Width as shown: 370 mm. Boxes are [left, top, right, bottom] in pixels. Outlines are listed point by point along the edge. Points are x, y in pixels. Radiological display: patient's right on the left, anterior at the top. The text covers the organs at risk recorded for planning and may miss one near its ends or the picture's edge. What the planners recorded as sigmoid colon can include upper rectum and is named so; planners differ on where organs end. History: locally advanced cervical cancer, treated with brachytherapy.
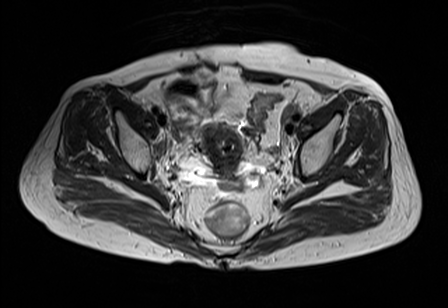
MRI of the female pelvis, axial T2-weighted image, whole slice.
The slice passes about 3.5 cm cranial to the center of the femoral heads. Organs at risk on this slice: the bladder and the rectum.
The bladder lies at box [230, 111, 244, 119].
The rectum occupies box [203, 202, 250, 238].